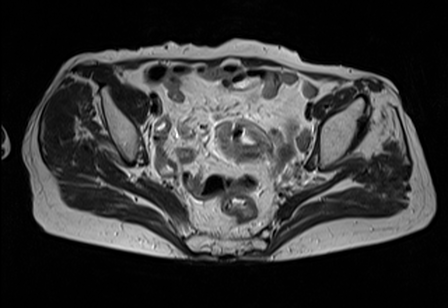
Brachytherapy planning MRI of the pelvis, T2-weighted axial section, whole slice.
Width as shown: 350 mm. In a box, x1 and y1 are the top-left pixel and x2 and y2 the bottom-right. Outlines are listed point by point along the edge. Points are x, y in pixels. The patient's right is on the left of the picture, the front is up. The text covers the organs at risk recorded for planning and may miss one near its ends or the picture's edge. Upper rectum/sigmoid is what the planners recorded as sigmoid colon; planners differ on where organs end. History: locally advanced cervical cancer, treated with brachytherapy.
This image is taken about 4 cm cranial to the center of the femoral heads. The upper rectum/sigmoid is seen across the midline.
[{"name": "upper rectum/sigmoid", "at": "box x1=183 y1=172 x2=257 y2=219"}]